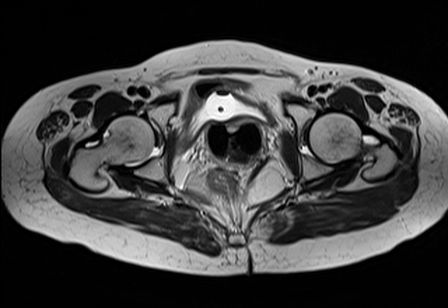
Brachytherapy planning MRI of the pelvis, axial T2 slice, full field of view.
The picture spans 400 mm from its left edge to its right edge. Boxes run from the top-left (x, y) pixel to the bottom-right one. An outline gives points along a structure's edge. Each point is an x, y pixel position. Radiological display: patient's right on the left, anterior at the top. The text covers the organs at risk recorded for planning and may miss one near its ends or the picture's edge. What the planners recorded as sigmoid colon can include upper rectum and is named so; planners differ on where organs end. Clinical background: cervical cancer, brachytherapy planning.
The slice passes about 1 cm below the center of the femoral heads. Organs at risk on this image: the bladder and the rectum. The bladder measures 9.0 x 6.9 cm (width x depth). The rectum measures 3.1 x 3.1 cm (width x depth).
Bladder: outline 200,77 240,77 247,80 249,86 237,94 251,102 265,102 275,121 268,123 247,115 238,115 226,121 212,119 178,153 175,150 175,142 184,100 191,84.
Rectum: outline 212,167 221,168 226,171 237,171 240,174 235,196 231,200 228,200 224,193 213,191 206,184 206,171.